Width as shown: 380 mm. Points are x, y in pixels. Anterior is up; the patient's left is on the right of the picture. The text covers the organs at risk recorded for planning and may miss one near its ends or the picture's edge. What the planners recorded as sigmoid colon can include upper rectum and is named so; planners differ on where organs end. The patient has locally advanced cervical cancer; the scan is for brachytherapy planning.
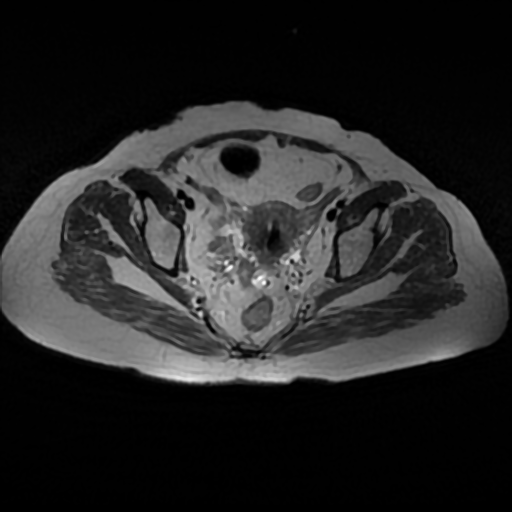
Pelvic MRI for brachytherapy planning, T2-weighted axial section, full field of view.
Level: about 3 cm above the center of the femoral heads. The rectum measures 22 x 24 mm (width x depth). The upper rectum/sigmoid is seen to the patient's right of the midline.
Rectum: (256, 315).
Upper rectum/sigmoid: (223, 246).